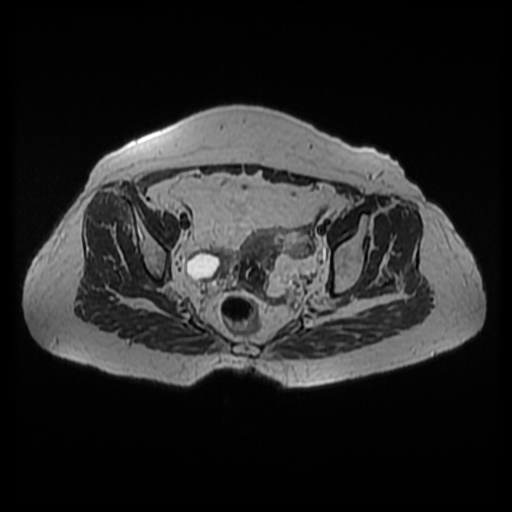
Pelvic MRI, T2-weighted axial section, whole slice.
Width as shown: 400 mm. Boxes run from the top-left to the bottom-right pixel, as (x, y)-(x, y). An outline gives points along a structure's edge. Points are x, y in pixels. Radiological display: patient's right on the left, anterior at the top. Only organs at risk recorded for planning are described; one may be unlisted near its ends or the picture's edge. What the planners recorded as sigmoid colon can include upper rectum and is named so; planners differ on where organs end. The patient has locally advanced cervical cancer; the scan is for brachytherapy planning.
Level: about 3 cm cranial to the center of the femoral heads. Organs at risk on this image: the bladder and the rectum. The bladder is 3.7 x 2.3 cm in width and depth on this image. The rectum is 3.0 x 3.3 cm in width and depth here.
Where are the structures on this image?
The bladder is seen at outline (196, 251) (211, 251) (229, 256) (230, 263) (225, 276) (222, 277) (216, 273) (214, 277) (209, 279) (195, 279) (188, 275) (184, 262) (189, 255).
Rectum: outline (232, 294) (247, 295) (257, 302) (259, 307) (259, 329) (256, 333) (237, 335) (225, 326) (221, 316) (221, 306) (224, 299).